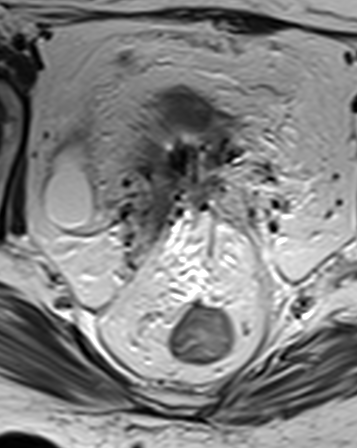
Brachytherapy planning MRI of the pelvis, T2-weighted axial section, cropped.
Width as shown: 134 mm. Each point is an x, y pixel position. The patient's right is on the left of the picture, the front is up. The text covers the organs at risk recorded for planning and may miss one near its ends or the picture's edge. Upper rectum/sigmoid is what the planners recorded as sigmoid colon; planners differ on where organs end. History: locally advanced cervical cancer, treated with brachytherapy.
The urinary bladder is 32 x 67 mm in width and depth on this image. The rectum measures 22 x 23 mm (width x depth).
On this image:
- Urinary bladder: (69, 193)
- Rectum: (204, 334)